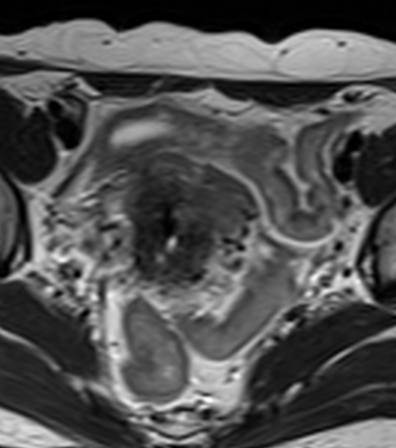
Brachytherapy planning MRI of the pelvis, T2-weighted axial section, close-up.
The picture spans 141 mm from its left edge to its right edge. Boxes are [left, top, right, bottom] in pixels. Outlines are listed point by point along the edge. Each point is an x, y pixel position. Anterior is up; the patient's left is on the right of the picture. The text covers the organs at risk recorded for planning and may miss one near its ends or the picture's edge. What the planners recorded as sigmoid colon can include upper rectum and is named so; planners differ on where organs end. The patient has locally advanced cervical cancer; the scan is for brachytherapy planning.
The bladder is 4.7 x 1.9 cm in width and depth on this image. This slice cuts the upper rectum/sigmoid in two places.
Positions:
- Bladder: box [101, 107, 231, 160]
- Upper rectum/sigmoid (part 1): box [125, 301, 187, 395]
- Upper rectum/sigmoid (part 2): outline 275,251 281,251 293,269 293,293 266,317 248,341 227,356 210,356 183,335 180,329 183,314 204,314 216,320 227,320 236,299 248,287 248,275 269,263